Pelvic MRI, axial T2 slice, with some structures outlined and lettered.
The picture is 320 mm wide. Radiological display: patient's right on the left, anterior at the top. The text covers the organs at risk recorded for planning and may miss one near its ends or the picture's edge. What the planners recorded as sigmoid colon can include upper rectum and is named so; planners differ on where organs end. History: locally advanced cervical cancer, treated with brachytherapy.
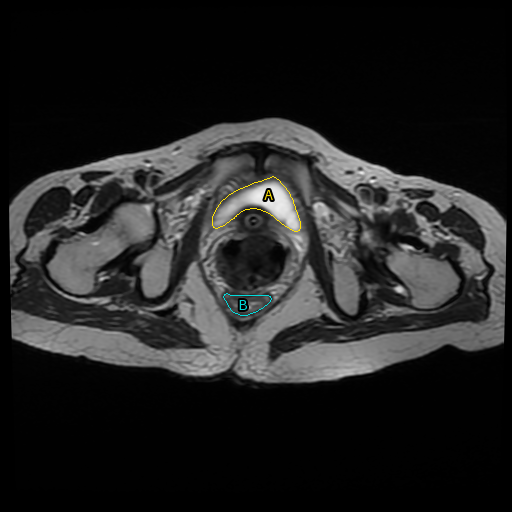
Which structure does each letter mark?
A: urinary bladder
B: rectum
The slice passes about 2 cm below the center of the femoral heads. The rectum is 31 x 14 mm in width and depth here.